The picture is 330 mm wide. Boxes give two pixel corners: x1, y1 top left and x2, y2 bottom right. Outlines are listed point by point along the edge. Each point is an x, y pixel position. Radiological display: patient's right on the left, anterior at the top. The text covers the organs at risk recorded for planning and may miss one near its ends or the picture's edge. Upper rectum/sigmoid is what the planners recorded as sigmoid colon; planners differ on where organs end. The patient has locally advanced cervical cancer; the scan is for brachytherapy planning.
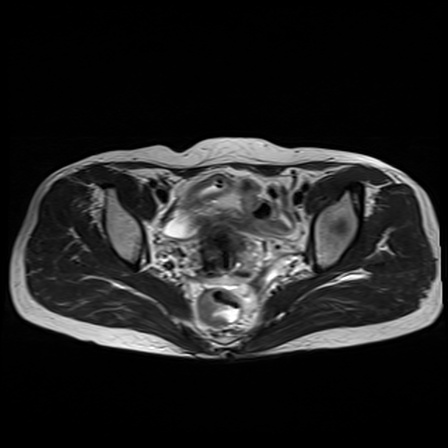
Pelvic MRI, axial T2-weighted image.
The slice passes about 3 cm cranial to the center of the femoral heads. The urinary bladder measures 33 x 26 mm (width x depth). The rectum measures 32 x 26 mm (width x depth).
Structures:
- Urinary bladder: outline 216,174 220,174 227,178 230,181 230,185 223,192 209,195 196,202 191,207 188,207 186,200 191,189 196,184 209,179
- Rectum: box x1=200 y1=288 x2=243 y2=322